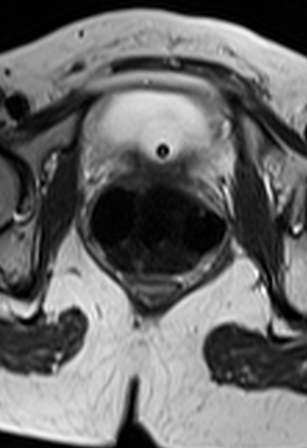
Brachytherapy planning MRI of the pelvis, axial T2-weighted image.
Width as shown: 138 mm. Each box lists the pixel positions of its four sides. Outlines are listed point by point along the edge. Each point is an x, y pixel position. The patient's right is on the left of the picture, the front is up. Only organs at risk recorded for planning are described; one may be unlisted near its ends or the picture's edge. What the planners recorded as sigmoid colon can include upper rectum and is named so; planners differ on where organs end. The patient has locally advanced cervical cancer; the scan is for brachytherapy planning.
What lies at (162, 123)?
Urinary bladder.
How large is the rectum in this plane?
The rectum is 26 x 15 mm in width and depth here.
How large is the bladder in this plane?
The urinary bladder measures 52 x 36 mm (width x depth).
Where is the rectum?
Outline (162, 281) (181, 284) (184, 295) (176, 307) (165, 312) (140, 312) (131, 307) (129, 301) (131, 287) (137, 284) (159, 284).
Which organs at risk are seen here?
This slice includes the urinary bladder and the rectum.